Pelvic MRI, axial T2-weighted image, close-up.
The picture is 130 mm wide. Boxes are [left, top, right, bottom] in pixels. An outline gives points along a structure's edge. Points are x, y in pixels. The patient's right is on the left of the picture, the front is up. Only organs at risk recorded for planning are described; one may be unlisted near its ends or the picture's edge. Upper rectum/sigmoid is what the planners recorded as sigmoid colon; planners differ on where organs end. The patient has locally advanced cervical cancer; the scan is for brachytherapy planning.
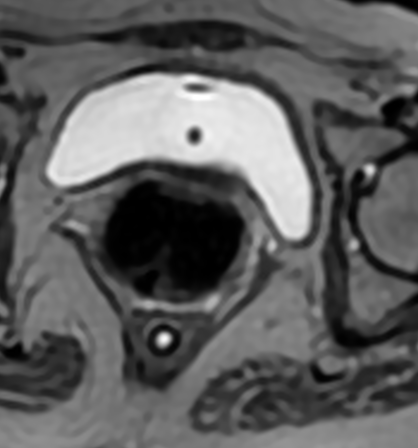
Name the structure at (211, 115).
Bladder.
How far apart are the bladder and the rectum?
The bladder and the rectum lie 34 mm apart at their closest.
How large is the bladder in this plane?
The bladder measures 88 x 57 mm (width x depth).
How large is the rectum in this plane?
The rectum is 24 x 16 mm in width and depth here.
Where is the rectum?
Box [134, 308, 212, 360].